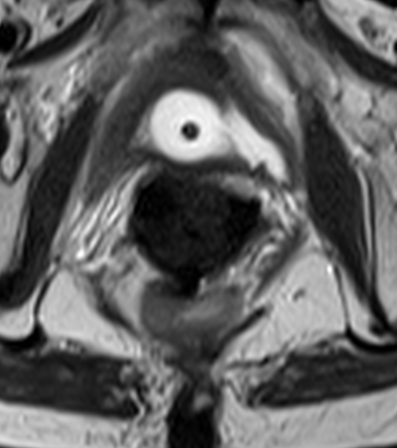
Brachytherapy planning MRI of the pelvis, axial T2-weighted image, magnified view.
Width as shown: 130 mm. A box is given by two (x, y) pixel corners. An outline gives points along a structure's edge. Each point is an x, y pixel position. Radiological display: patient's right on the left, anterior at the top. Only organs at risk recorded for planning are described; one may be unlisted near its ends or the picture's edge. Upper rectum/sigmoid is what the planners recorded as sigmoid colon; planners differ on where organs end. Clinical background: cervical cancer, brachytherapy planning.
The bladder measures 6.7 x 5.4 cm (width x depth). A gap of 32 mm separates the bladder from the rectum on this image.
The bladder occupies outline (175, 41) (202, 45) (225, 61) (245, 105) (286, 142) (289, 179) (272, 182) (219, 162) (168, 162) (138, 152) (92, 202) (95, 148) (122, 78) (145, 51).
The rectum lies at outline (148, 286) (175, 286) (185, 296) (209, 296) (222, 286) (235, 286) (239, 309) (212, 343) (175, 343) (148, 326).